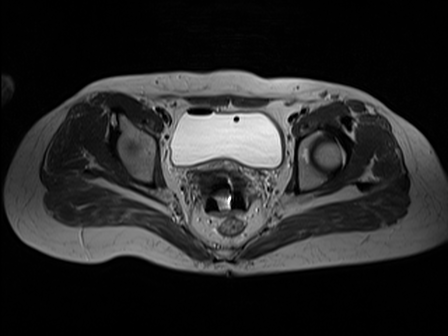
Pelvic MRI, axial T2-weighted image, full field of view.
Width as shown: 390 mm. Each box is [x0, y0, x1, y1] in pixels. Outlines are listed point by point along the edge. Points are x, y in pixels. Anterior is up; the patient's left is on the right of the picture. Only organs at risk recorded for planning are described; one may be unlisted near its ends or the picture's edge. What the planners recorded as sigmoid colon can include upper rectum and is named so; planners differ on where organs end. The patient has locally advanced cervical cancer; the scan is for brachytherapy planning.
This image is taken about 2 cm above the center of the femoral heads. The rectum is 24 x 18 mm in width and depth here.
Positions:
- Bladder: outline 191,107 214,108 223,114 240,111 265,112 282,130 282,161 276,167 269,168 245,165 227,157 202,161 196,165 175,164 171,160 170,140 178,119
- Rectum: outline 230,216 240,219 244,223 244,228 237,235 226,235 217,230 217,227
- Left femoral head: outline 325,137 333,137 340,146 339,164 332,171 321,168 312,158 314,146